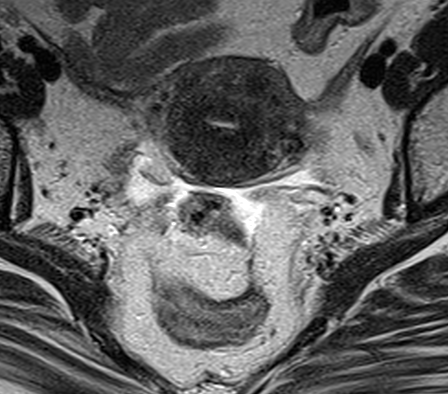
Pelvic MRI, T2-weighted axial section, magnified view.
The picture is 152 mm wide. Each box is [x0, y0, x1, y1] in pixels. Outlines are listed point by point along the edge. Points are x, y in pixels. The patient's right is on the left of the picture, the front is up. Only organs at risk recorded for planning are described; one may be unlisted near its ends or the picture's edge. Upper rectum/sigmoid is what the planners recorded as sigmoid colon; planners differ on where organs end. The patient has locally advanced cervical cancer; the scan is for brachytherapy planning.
This slice cuts the upper rectum/sigmoid in two places.
The upper rectum/sigmoid (part 1) is seen at outline 170,284 214,304 230,304 252,291 263,304 263,315 252,333 241,341 195,346 175,339 159,317 159,293.
Upper rectum/sigmoid (part 2): outline 194,190 214,192 229,199 230,210 243,230 241,241 238,243 232,241 221,230 195,232 179,223 177,210 188,194.